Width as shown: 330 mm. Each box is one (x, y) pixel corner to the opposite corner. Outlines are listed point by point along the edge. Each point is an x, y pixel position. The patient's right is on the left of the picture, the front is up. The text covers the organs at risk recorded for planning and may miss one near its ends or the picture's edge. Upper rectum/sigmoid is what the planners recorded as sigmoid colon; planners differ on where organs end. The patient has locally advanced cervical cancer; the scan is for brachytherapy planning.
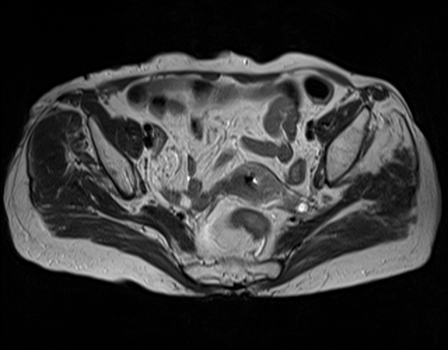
Pelvic MRI, axial T2-weighted image, full field of view.
The slice passes about 4 cm above the center of the femoral heads. The rectum is 28 x 23 mm in width and depth here.
Positions:
- Rectum: box (231, 209) to (268, 238)